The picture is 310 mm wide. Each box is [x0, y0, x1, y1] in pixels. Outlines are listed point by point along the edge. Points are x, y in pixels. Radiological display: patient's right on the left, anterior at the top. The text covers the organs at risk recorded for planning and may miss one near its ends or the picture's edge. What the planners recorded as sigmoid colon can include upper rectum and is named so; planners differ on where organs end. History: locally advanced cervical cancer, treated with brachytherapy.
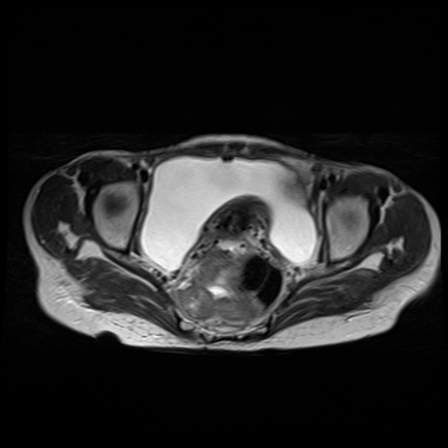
Brachytherapy planning MRI of the pelvis, axial T2-weighted image, whole slice.
This image is taken about 2.5 cm above the center of the femoral heads. Organs at risk on this slice: the bladder and the rectum. The bladder measures 124 x 81 mm (width x depth).
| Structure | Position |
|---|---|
| bladder | box [139, 154, 317, 271] |
| rectum | box [179, 253, 282, 320] |